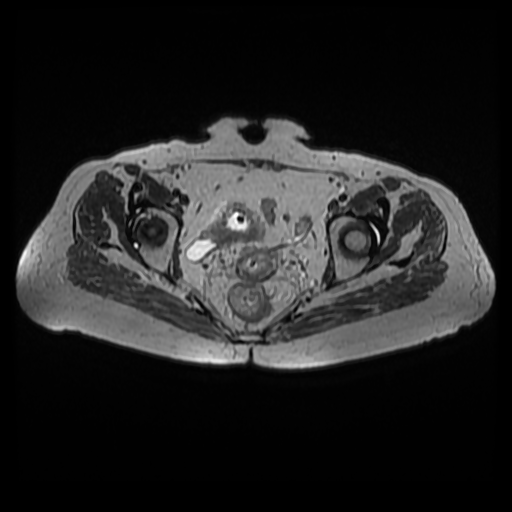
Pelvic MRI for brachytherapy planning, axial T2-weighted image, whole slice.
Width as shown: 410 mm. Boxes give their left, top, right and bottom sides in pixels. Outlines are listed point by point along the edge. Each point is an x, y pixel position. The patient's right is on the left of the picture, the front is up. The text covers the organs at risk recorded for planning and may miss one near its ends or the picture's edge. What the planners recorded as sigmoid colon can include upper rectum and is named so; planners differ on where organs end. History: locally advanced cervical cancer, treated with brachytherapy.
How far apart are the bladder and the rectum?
A gap of 32 mm separates the urinary bladder from the rectum on this image.
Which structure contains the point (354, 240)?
Left femoral head.
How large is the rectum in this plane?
The rectum measures 34 x 32 mm (width x depth).
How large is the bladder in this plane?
The urinary bladder is 63 x 47 mm in width and depth on this image.
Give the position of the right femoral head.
Box left=147, top=226, right=157, bottom=236.
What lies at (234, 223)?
Urinary bladder.